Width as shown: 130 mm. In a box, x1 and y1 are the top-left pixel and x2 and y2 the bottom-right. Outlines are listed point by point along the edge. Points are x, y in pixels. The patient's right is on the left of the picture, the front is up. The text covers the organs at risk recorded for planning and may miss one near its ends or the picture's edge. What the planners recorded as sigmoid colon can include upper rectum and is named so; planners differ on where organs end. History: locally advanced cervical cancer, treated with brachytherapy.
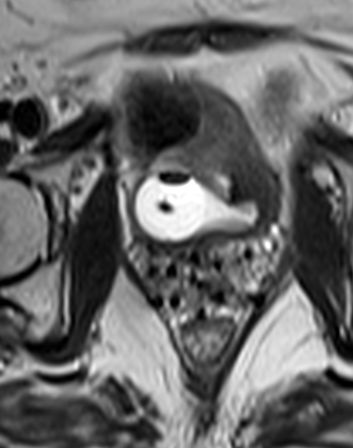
Pelvic MRI, axial T2 slice, close-up.
Organs at risk on this image: the bladder and the rectum. The bladder measures 6.4 x 6.6 cm (width x depth). The rectum measures 2.0 x 1.8 cm (width x depth).
Bladder: box x1=109 y1=68 x2=281 y2=247.
The rectum lies at box x1=184 y1=316 x2=237 y2=363.